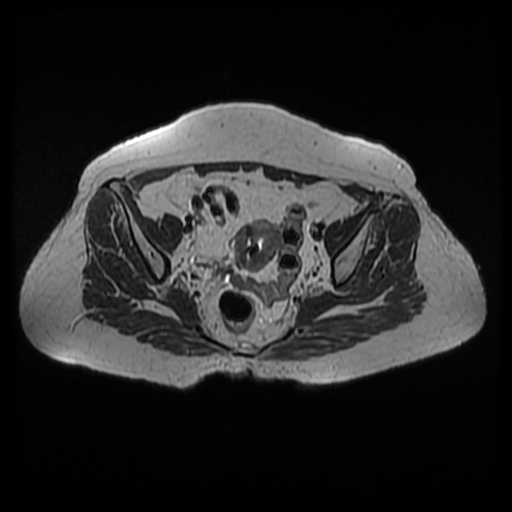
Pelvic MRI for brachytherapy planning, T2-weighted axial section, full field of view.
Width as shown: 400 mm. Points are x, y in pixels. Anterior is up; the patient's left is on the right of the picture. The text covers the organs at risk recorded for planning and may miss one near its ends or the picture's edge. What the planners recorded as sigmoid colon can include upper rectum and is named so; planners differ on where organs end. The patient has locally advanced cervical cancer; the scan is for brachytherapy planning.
Level: about 4 cm above the center of the femoral heads. This slice includes the upper rectum/sigmoid. The upper rectum/sigmoid is seen across the midline.
On this image:
- Upper rectum/sigmoid: (237, 311)